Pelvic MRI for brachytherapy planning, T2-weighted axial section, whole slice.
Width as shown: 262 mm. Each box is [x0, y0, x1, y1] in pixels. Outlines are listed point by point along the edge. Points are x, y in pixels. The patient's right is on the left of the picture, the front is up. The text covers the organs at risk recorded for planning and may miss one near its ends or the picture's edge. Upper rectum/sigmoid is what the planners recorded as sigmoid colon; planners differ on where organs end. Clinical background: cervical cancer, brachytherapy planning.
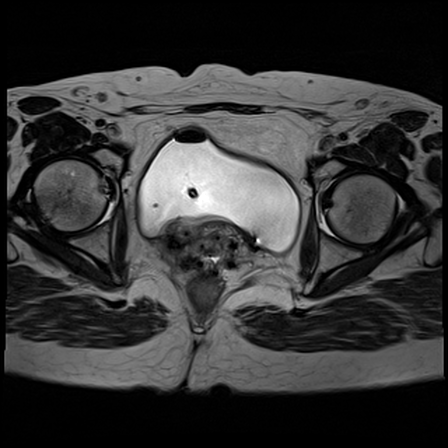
The slice passes near the center of the femoral heads. The urinary bladder is 95 x 73 mm in width and depth on this image. The rectum measures 22 x 28 mm (width x depth). A gap of 26 mm separates the urinary bladder from the rectum on this image. In this plane the right femoral head is 48 mm across and the left 43 mm.
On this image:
- Urinary bladder: box [136, 126, 297, 250]
- Rectum: box [183, 270, 220, 317]
- Right femoral head: box [34, 161, 114, 229]
- Left femoral head: box [328, 174, 397, 240]